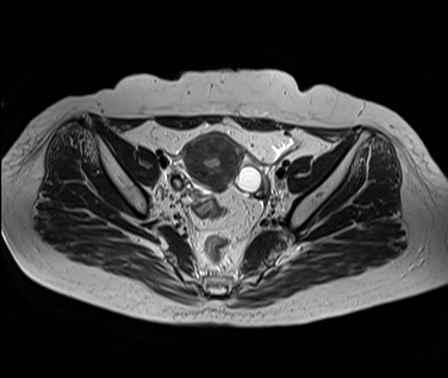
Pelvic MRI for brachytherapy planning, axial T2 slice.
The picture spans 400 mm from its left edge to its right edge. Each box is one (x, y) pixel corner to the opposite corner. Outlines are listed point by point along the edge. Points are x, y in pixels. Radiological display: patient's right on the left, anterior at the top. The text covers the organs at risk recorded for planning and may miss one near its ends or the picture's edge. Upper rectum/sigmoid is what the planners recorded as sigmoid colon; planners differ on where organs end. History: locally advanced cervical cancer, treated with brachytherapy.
This image is taken about 5.5 cm above the center of the femoral heads.
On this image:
- Upper rectum/sigmoid: outline 213,234 216,234 227,241 221,248 217,249 219,259 216,262 213,262 203,249 205,240